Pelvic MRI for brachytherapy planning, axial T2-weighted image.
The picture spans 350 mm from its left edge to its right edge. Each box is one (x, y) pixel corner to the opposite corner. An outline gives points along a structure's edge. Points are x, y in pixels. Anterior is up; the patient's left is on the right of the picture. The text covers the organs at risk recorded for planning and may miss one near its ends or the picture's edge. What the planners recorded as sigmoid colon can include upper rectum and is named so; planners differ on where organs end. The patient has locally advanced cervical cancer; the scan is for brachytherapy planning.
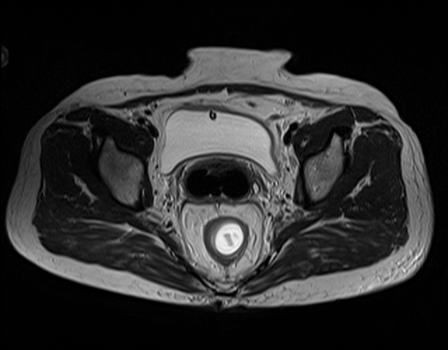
This image is taken about 3 cm above the center of the femoral heads. The urinary bladder is 9.5 x 5.8 cm in width and depth on this image. The rectum is 3.5 x 3.6 cm in width and depth here.
On this image:
- Urinary bladder: outline 182,102 226,108 265,125 273,135 273,157 280,172 272,175 251,157 228,153 191,154 172,172 164,172 160,168 160,151 165,135 164,123
- Rectum: outline 223,217 235,217 248,226 248,238 230,262 216,258 205,245 206,227 213,220